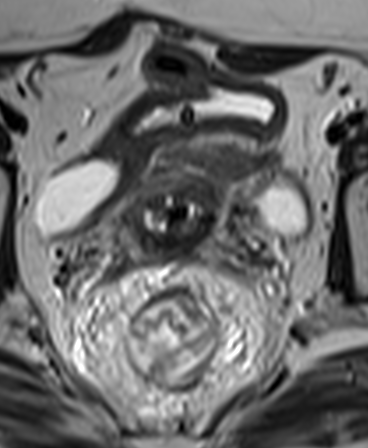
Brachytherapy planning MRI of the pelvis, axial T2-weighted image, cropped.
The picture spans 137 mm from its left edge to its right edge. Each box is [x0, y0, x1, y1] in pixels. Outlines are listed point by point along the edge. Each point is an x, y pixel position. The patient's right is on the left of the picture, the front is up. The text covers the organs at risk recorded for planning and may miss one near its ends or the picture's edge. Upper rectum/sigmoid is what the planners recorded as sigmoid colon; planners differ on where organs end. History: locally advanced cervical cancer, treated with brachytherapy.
The rectum is 3.4 x 3.9 cm in width and depth here. A gap of 37 mm separates the urinary bladder from the rectum on this image.
The urinary bladder lies at outline 156,40 188,51 220,75 269,86 283,100 280,135 273,142 258,142 248,132 206,132 156,146 128,170 114,195 82,227 58,241 47,241 33,227 33,202 40,188 86,153 139,100 146,89 142,54.
The rectum occupies box [127, 282, 217, 387].